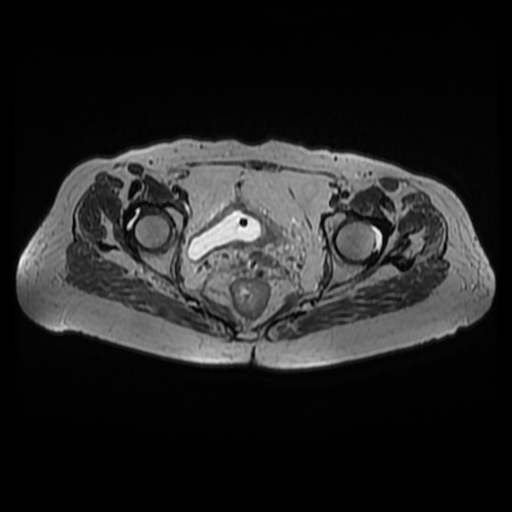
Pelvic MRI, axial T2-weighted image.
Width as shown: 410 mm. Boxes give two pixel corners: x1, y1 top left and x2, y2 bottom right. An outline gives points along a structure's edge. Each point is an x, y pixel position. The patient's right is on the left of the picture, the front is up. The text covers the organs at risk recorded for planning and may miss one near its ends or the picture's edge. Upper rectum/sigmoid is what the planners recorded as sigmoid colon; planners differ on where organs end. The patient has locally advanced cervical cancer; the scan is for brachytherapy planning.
This image is taken about 1 cm cranial to the center of the femoral heads. The bladder is 8.1 x 6.2 cm in width and depth on this image. A gap of 25 mm separates the bladder from the rectum on this image.
Bladder: outline 237,183 241,186 240,194 244,202 267,220 284,227 286,240 266,246 230,246 197,260 189,259 187,250 190,240 231,202.
The rectum is seen at outline 243,277 264,281 270,287 270,297 265,307 253,318 238,313 232,304 230,286 234,280.
The right femoral head lies at outline 149,215 160,217 167,223 167,237 160,246 155,248 145,246 137,239 135,235 136,222 139,219.
The left femoral head occupies outline 352,223 367,223 374,234 371,251 367,258 362,261 348,260 337,249 337,234 339,230.